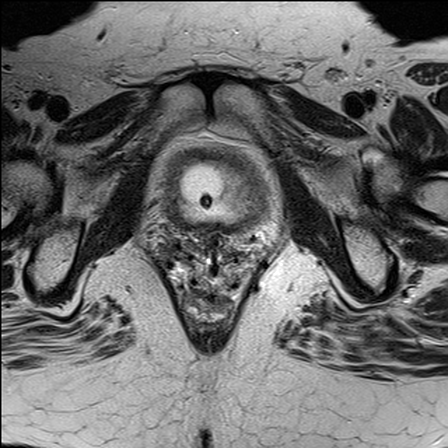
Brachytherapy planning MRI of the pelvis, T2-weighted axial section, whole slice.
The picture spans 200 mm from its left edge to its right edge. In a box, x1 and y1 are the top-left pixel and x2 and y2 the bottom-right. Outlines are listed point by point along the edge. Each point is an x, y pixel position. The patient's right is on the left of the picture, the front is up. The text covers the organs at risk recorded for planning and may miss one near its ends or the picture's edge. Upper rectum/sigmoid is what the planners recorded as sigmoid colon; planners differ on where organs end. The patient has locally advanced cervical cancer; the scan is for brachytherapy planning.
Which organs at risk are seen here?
Organs at risk on this image: the urinary bladder and the rectum.
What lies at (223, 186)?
Urinary bladder.
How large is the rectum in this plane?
The rectum measures 24 x 16 mm (width x depth).
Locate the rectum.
Outline 192,289 227,298 233,304 231,312 219,322 205,322 195,319 189,315 179,297.
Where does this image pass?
This image is taken about 2 cm below the center of the femoral heads.